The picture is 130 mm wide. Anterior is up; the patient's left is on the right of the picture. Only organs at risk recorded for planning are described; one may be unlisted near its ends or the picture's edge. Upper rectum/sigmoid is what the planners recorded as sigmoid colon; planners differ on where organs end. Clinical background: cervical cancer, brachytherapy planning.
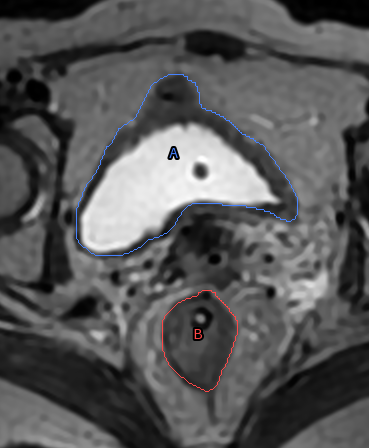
Pelvic MRI for brachytherapy planning, axial T2-weighted image, with some structures outlined and lettered.
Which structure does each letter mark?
A: bladder
B: rectum
A gap of 24 mm separates the bladder from the rectum on this image.